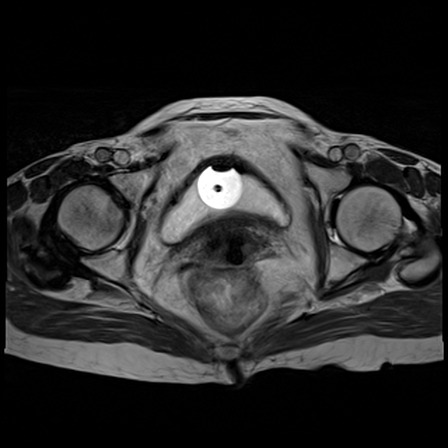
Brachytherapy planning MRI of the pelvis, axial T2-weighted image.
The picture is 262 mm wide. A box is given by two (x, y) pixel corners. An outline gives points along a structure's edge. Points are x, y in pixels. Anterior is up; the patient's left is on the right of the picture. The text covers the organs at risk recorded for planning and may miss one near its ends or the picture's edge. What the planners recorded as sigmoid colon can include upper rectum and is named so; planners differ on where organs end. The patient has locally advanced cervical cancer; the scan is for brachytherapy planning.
The slice passes near the center of the femoral heads. Organs at risk on this image: the bladder, the rectum and both femoral heads. The rectum measures 44 x 37 mm (width x depth). A gap of 20 mm separates the bladder from the rectum on this image.
The bladder is seen at box (160, 155)-(290, 241).
The rectum lies at box (189, 267)-(264, 329).
The right femoral head lies at box (57, 186)-(119, 250).
Left femoral head: box (339, 185)-(398, 248).